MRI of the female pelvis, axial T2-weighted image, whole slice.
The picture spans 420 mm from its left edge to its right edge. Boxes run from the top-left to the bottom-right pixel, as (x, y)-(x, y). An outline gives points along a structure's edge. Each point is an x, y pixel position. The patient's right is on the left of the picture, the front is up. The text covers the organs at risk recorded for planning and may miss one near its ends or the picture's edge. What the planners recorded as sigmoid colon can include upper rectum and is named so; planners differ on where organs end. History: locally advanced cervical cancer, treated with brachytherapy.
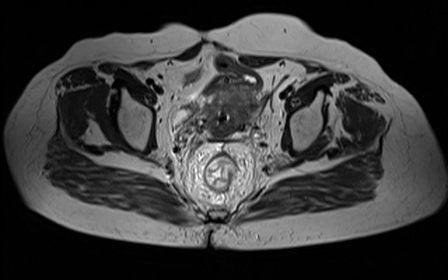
The slice passes about 2 cm cranial to the center of the femoral heads. Organs at risk on this slice: the urinary bladder and the rectum.
The urinary bladder is seen at outline (219, 55) (231, 56) (241, 66) (258, 74) (262, 79) (262, 86) (259, 88) (255, 88) (251, 86) (238, 83) (230, 83) (217, 88) (177, 130) (174, 130) (171, 128) (172, 115) (179, 107) (196, 97) (213, 80) (217, 72) (214, 67) (214, 59).
Rectum: box (204, 150)-(237, 192).